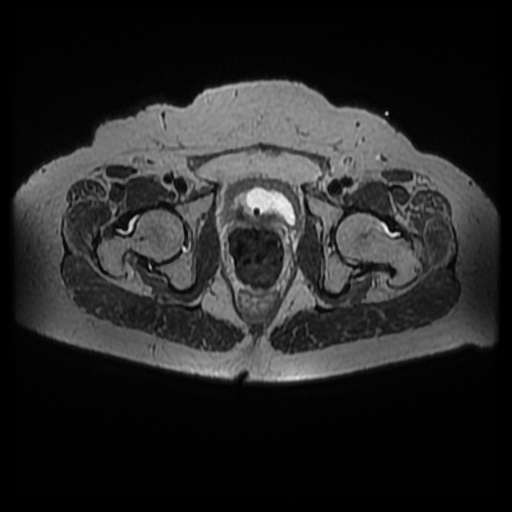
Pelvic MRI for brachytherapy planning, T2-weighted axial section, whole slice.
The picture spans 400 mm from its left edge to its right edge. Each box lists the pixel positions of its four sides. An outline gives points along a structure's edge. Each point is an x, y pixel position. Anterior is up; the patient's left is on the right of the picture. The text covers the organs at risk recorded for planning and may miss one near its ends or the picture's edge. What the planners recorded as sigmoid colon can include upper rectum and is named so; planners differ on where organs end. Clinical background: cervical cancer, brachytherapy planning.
Level: about 1 cm caudal to the center of the femoral heads. This slice includes the urinary bladder and the rectum. The urinary bladder is 61 x 38 mm in width and depth on this image. The rectum is 33 x 24 mm in width and depth here.
The urinary bladder occupies box left=220, top=178, right=297, bottom=226.
Rectum: box left=238, top=289, right=279, bottom=319.